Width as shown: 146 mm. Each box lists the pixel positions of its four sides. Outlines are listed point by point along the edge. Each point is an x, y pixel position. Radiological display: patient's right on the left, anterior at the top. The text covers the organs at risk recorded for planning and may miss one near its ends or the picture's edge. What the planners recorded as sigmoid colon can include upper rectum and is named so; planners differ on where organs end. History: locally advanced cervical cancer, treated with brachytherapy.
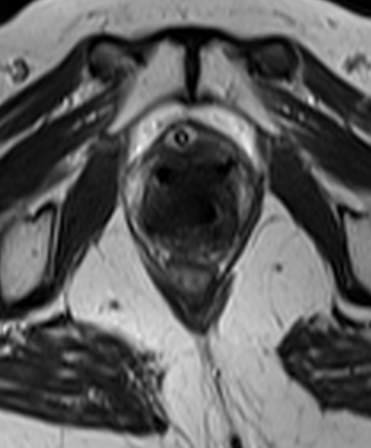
Brachytherapy planning MRI of the pelvis, T2-weighted axial section, cropped.
The rectum measures 2.1 x 1.5 cm (width x depth).
[{"name": "rectum", "at": "outline (170, 262) (176, 262) (182, 268) (208, 268) (214, 275) (208, 284) (208, 291) (202, 297) (192, 297) (182, 291) (163, 272)"}]